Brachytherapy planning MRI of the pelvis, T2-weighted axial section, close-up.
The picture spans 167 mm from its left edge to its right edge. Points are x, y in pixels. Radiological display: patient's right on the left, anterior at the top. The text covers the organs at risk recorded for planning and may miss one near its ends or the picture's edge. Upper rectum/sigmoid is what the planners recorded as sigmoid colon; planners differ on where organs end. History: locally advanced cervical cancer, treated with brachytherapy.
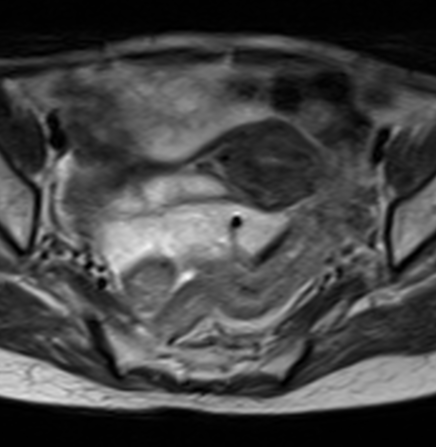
Organs at risk on this slice: the upper rectum/sigmoid. The upper rectum/sigmoid is seen across the midline.
[{"name": "upper rectum/sigmoid", "at": "(324, 235)"}]